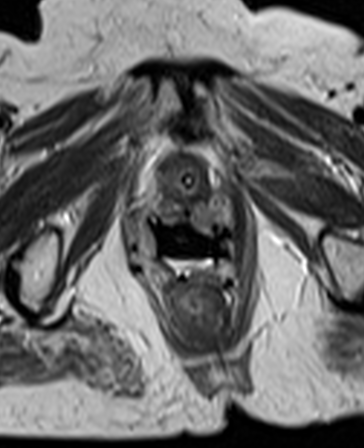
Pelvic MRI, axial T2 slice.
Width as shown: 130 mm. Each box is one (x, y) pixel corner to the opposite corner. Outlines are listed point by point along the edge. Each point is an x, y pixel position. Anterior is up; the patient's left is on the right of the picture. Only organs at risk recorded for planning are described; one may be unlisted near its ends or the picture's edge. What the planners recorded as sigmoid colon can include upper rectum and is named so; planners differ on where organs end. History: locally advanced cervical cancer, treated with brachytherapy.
Organs at risk on this image: the rectum. The rectum is 19 x 20 mm in width and depth here.
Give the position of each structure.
The rectum is seen at outline 175,282 209,282 218,290 218,322 209,334 195,334 177,322 169,308 169,287.